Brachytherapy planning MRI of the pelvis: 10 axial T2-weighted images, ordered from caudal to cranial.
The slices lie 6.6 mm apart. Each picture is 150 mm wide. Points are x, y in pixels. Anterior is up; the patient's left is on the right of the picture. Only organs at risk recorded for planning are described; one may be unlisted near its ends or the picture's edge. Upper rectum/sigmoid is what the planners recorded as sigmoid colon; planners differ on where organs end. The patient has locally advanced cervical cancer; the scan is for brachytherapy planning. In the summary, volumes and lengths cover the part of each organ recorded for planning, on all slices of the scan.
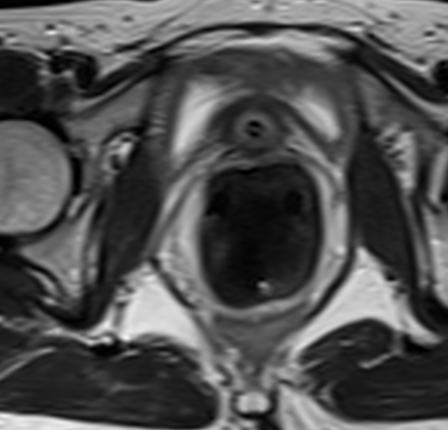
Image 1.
Points: bladder (220, 88), rectum (257, 338). The rectum is 2.9 x 2.2 cm in width and depth here. The bladder and the rectum lie 52 mm apart at their closest.
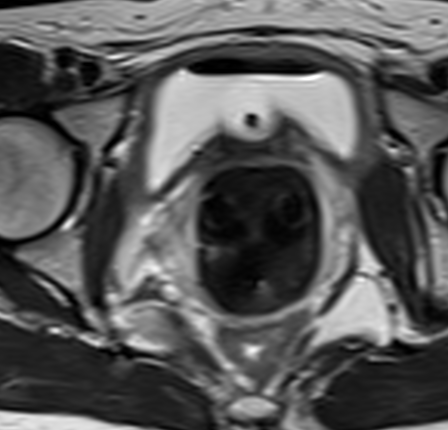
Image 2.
Points: bladder (217, 94), rectum (257, 347). The bladder is 7.7 x 5.1 cm in width and depth on this image. A gap of 50 mm separates the bladder from the rectum on this image.
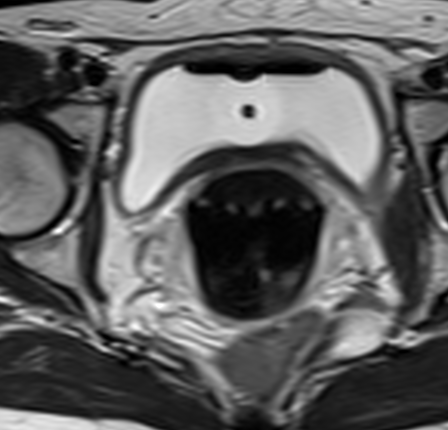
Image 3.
Points: bladder (193, 103), rectum (254, 363). The bladder is 9.0 x 5.6 cm in width and depth on this image. The bladder and the rectum lie 42 mm apart at their closest.
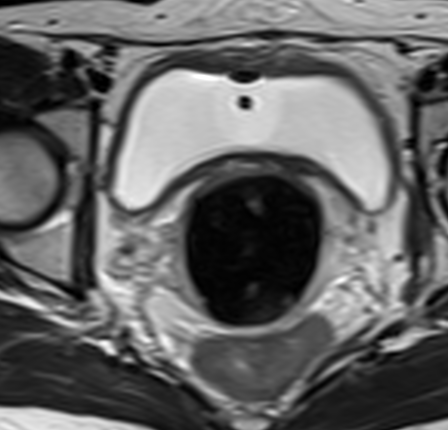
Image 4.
Points: bladder (193, 109), rectum (251, 369). The rectum is 4.5 x 2.8 cm in width and depth here.
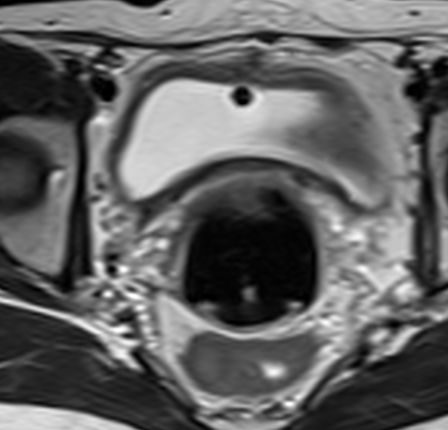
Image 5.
Points: bladder (186, 115), rectum (223, 366). The rectum is 4.6 x 2.2 cm in width and depth here.
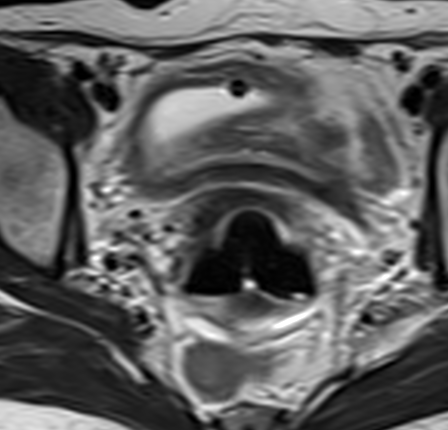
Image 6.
Points: bladder (214, 118), rectum (214, 369). The bladder is 7.5 x 4.9 cm in width and depth on this image.
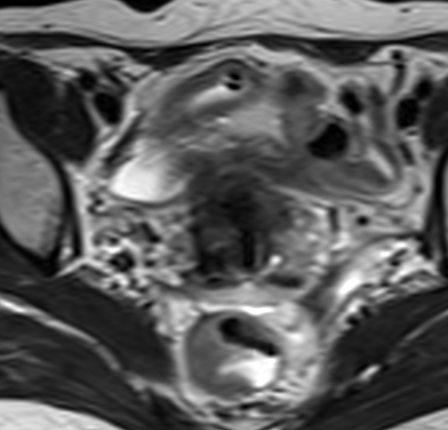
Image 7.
Points: bladder (230, 81), rectum (230, 350). The rectum is 3.2 x 2.6 cm in width and depth here.
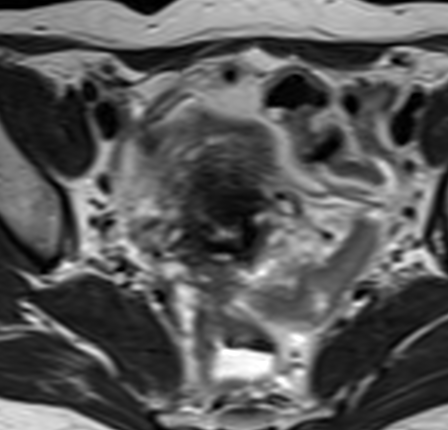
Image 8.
Points: bladder (230, 72), upper rectum/sigmoid colon (236, 347). The bladder is 5 x 7 mm in width and depth on this image. The upper rectum/sigmoid colon is seen across the midline.
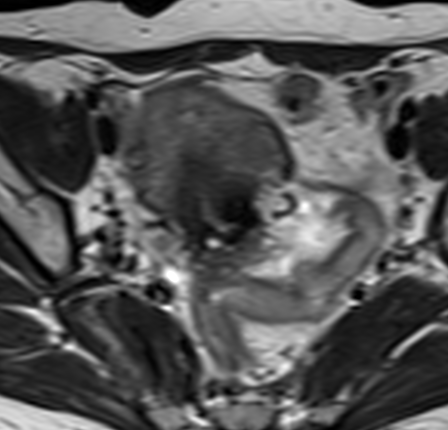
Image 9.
Points: upper rectum/sigmoid colon (316, 291). The upper rectum/sigmoid colon is seen across the midline.
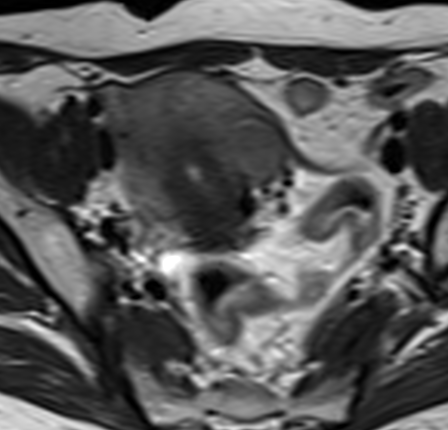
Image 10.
Points: upper rectum/sigmoid colon (223, 291). The upper rectum/sigmoid colon lies across the midline.
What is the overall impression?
- The bladder takes up about 108 mL and is 5.3 cm tall as recorded.
- The recorded part of the rectum is 5.0 cm tall, about 28 mL.
- Upper rectum/sigmoid colon, recorded part: about 24 mL over 2.0 cm in height.
- The rectum is deepest on image 3 (30 mm front to back).